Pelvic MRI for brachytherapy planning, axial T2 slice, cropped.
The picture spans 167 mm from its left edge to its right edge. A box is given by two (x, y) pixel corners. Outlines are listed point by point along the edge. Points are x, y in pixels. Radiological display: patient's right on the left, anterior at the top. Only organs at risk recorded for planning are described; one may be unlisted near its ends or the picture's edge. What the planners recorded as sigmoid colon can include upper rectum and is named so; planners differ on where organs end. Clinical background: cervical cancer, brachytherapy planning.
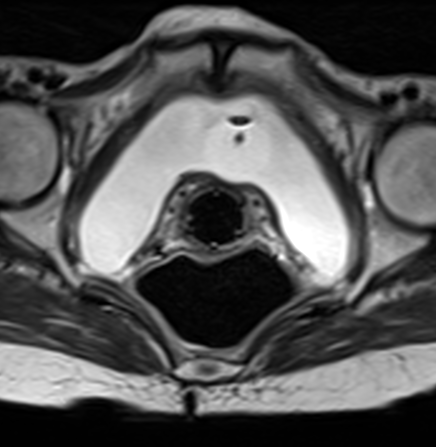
The urinary bladder measures 115 x 84 mm (width x depth).
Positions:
- Urinary bladder: outline (182, 66) (263, 76) (309, 112) (364, 208) (362, 256) (344, 281) (311, 278) (261, 185) (215, 175) (182, 175) (170, 187) (122, 273) (92, 276) (81, 268) (66, 245) (66, 225) (99, 147)
- Rectum: outline (253, 240) (271, 245) (303, 281) (321, 288) (256, 346) (240, 354) (195, 349) (140, 303) (134, 276) (165, 251) (190, 248) (220, 258)